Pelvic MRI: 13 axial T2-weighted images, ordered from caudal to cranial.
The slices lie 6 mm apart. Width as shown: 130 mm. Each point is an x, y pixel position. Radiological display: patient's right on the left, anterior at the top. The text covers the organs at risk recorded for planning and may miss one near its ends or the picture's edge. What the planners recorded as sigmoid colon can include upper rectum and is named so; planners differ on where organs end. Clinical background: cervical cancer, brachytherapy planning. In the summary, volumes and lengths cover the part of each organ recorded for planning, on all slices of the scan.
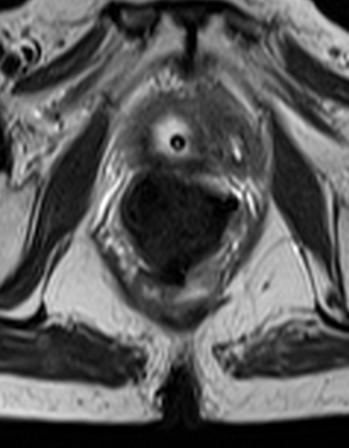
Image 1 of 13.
Points: urinary bladder (201, 127), rectum (177, 301). The rectum is 3.3 x 1.8 cm in width and depth here.
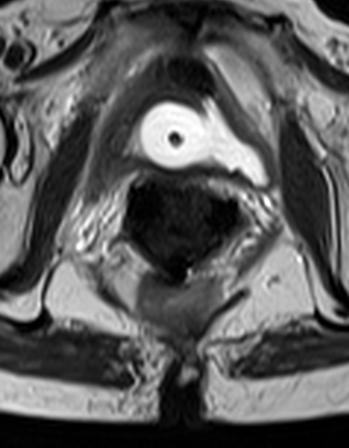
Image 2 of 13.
Points: urinary bladder (180, 113), rectum (183, 307). A gap of 34 mm separates the urinary bladder from the rectum on this image.
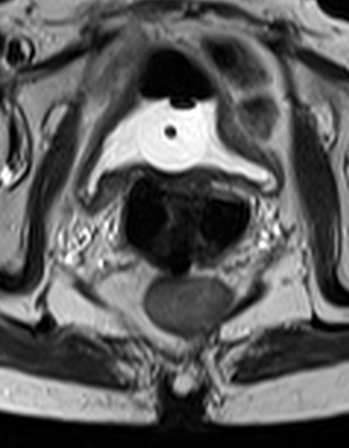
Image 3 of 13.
Points: urinary bladder (177, 116), rectum (183, 304). The urinary bladder measures 7.9 x 6.1 cm (width x depth). The rectum measures 3.3 x 2.2 cm (width x depth). A gap of 36 mm separates the urinary bladder from the rectum on this image.
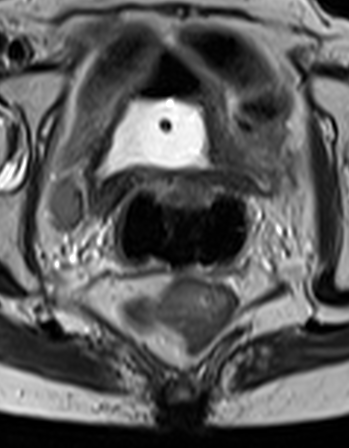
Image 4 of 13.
Points: urinary bladder (171, 121), rectum (198, 307). The urinary bladder measures 6.2 x 6.1 cm (width x depth). The rectum measures 4.3 x 2.8 cm (width x depth). The urinary bladder and the rectum lie 32 mm apart at their closest.
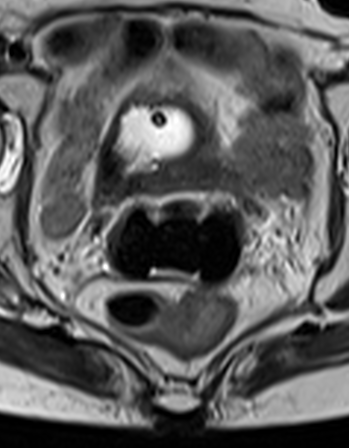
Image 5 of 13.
Points: urinary bladder (154, 145), rectum (186, 327). The urinary bladder and the rectum lie 30 mm apart at their closest.
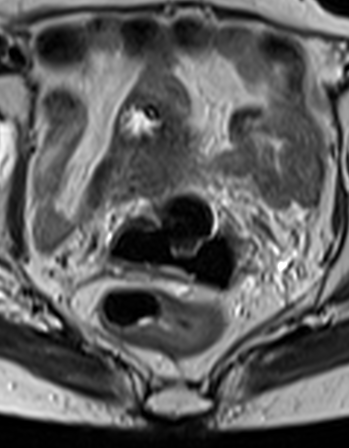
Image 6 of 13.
Points: urinary bladder (145, 121), rectum (157, 318). The urinary bladder measures 2.8 x 2.4 cm (width x depth). The urinary bladder and the rectum lie 52 mm apart at their closest.
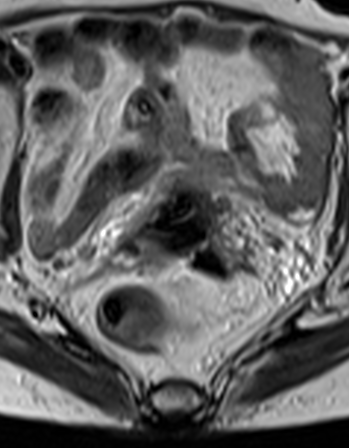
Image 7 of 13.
Points: urinary bladder (142, 110), rectum (133, 315). The urinary bladder measures 1.4 x 1.3 cm (width x depth).
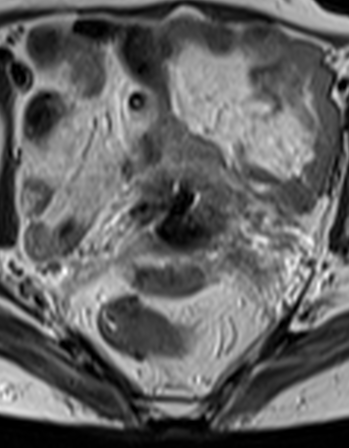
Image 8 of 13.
Points: urinary bladder (136, 101), rectum (130, 327). The rectum measures 3.3 x 2.4 cm (width x depth).
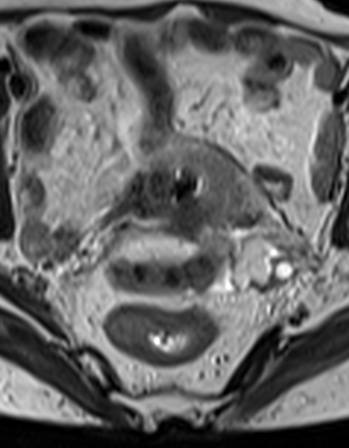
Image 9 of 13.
Points: rectum (160, 339), upper rectum/sigmoid (195, 274). The rectum measures 4.4 x 2.5 cm (width x depth). The upper rectum/sigmoid is seen across the midline.
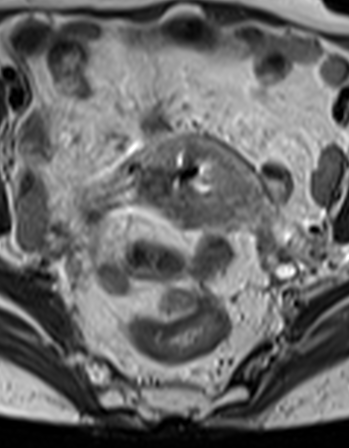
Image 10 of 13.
Points: upper rectum/sigmoid (142, 260). The upper rectum/sigmoid lies across the midline.
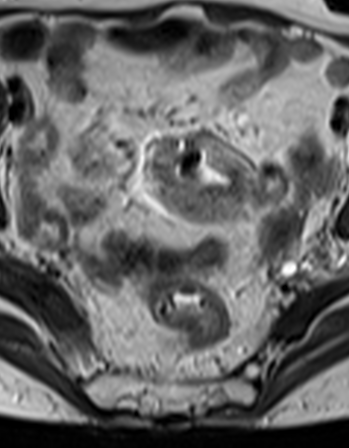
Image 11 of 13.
Points: upper rectum/sigmoid (177, 304). The upper rectum/sigmoid lies across the midline.
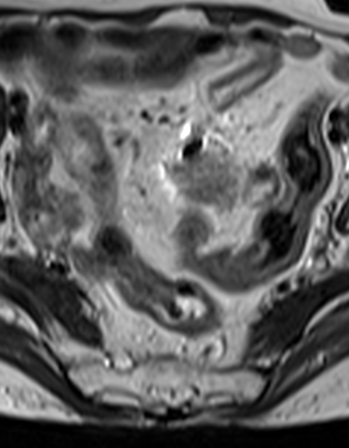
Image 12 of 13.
Points: upper rectum/sigmoid (186, 307). The upper rectum/sigmoid lies across the midline.
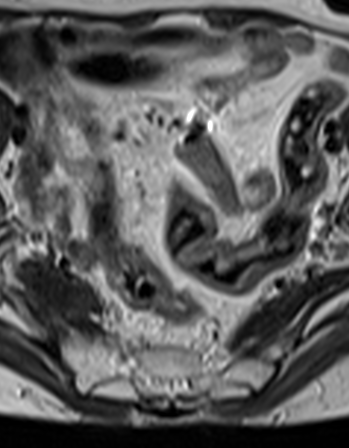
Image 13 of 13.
Points: upper rectum/sigmoid (124, 265). The upper rectum/sigmoid lies to the patient's right of the midline.
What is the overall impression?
Urinary bladder, as recorded: about 65 mL, 5.1 cm tall. Rectum, recorded part: about 34 mL over 5.4 cm. The recorded part of the upper rectum/sigmoid is 3.0 cm tall, about 30 mL. The rectum is deepest on image 4 (28 mm front to back).